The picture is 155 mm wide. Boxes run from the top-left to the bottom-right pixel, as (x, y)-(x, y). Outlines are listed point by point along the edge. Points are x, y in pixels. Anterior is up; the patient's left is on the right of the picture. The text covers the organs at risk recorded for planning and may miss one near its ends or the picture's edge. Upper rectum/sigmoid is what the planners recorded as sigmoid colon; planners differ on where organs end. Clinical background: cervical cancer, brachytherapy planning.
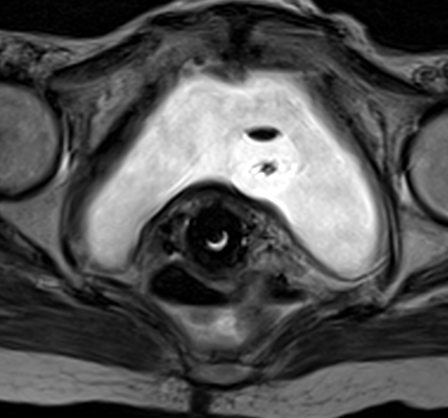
Pelvic MRI for brachytherapy planning, axial T2 slice, close-up.
This slice includes the bladder and the rectum. The rectum is 5.8 x 3.1 cm in width and depth here.
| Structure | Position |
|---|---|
| bladder | box (73, 59)-(392, 278) |
| rectum | box (142, 265)-(309, 354) |